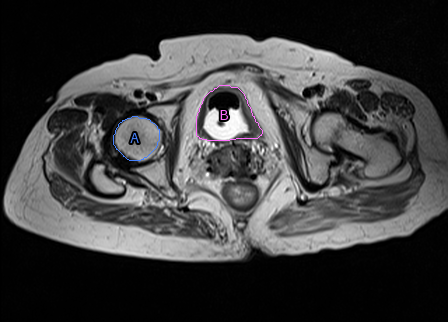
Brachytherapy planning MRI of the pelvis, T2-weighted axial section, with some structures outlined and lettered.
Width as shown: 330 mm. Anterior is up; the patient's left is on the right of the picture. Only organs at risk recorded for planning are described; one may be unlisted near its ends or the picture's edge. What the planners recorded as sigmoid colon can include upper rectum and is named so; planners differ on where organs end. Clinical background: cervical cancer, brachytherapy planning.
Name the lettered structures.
A: right femoral head
B: bladder
This image is taken about 1 cm below the center of the femoral heads. The rectum measures 26 x 21 mm (width x depth). A gap of 31 mm separates the bladder from the rectum on this image.